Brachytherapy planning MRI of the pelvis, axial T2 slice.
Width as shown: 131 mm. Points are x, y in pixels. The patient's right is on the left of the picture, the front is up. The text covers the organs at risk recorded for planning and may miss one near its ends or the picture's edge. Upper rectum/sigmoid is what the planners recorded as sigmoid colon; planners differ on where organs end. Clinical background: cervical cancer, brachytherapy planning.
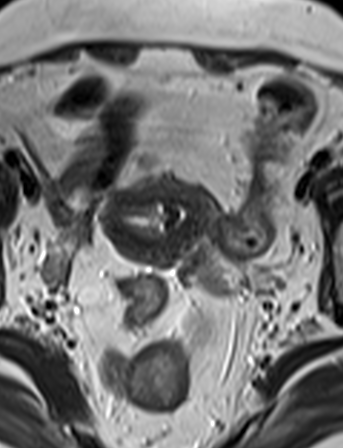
The upper rectum/sigmoid colon lies to the patient's right of the midline.
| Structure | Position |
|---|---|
| urinary bladder | (144, 158) |
| rectum | (156, 379) |
| upper rectum/sigmoid colon | (147, 293) |